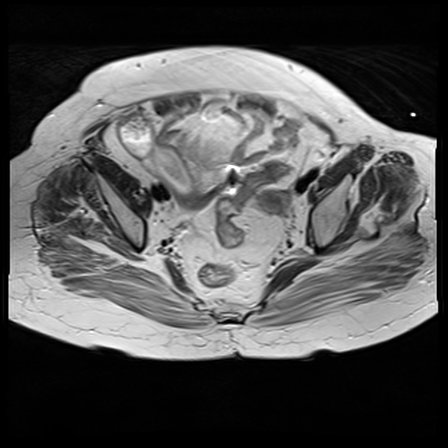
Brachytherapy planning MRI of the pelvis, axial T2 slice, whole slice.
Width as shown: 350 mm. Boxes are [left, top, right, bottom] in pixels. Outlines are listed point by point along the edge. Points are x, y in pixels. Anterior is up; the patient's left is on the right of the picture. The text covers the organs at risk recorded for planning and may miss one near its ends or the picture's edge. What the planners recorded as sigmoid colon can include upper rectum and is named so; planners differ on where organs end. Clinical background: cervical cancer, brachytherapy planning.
This image is taken about 3 cm cranial to the center of the femoral heads. This slice cuts the upper rectum/sigmoid in two places.
Structures:
- Urinary bladder: outline 191,164 199,170 209,171 214,177 214,179 209,185 199,185 193,179 188,170 188,167
- Upper rectum/sigmoid (part 1): outline 206,266 228,268 234,270 235,277 233,283 230,284 206,284 203,283 199,276 200,270
- Upper rectum/sigmoid (part 2): outline 269,160 286,160 289,161 290,168 286,174 261,186 237,213 233,224 244,235 241,245 221,245 216,231 216,207 219,200 228,198 247,175 258,170